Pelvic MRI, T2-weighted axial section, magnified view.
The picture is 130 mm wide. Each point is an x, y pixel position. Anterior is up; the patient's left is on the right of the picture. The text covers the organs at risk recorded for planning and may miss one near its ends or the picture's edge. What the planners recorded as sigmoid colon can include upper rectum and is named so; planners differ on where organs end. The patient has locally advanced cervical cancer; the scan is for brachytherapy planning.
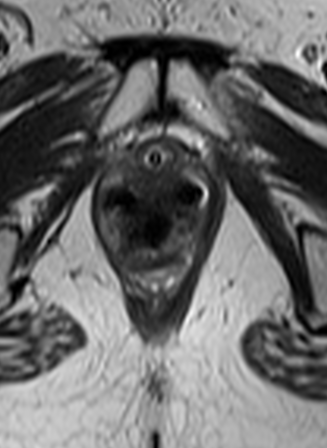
The rectum is 25 x 18 mm in width and depth here.
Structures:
- Rectum: (155, 278)